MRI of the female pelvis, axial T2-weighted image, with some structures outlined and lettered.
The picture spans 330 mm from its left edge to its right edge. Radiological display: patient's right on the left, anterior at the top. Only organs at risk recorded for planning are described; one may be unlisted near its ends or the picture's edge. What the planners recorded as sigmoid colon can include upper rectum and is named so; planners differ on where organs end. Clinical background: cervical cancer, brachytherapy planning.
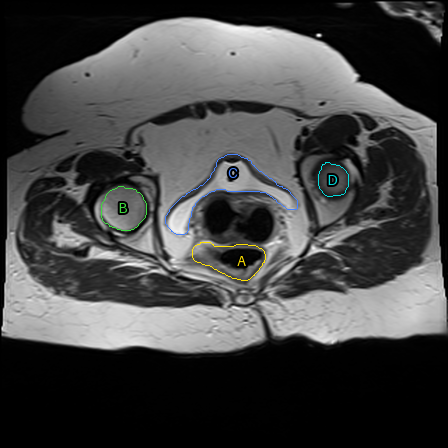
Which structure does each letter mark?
A: rectum
B: right femoral head
C: bladder
D: left femoral head
The slice passes about 1 cm above the center of the femoral heads. The bladder measures 98 x 60 mm (width x depth). The rectum measures 55 x 29 mm (width x depth).